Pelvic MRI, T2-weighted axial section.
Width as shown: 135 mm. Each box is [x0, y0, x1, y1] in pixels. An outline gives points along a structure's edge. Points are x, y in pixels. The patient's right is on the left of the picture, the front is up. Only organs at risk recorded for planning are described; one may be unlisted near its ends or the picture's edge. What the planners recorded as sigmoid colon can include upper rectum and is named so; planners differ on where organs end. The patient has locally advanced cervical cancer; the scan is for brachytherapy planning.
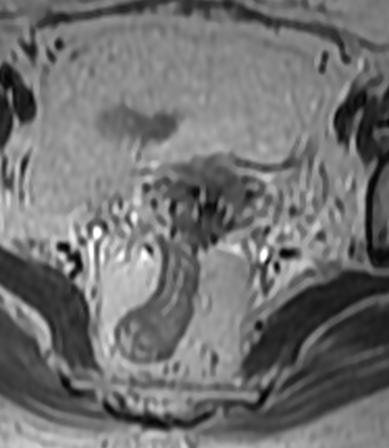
This slice includes the upper rectum/sigmoid.
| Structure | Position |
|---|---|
| upper rectum/sigmoid | box [114, 237, 197, 361] |